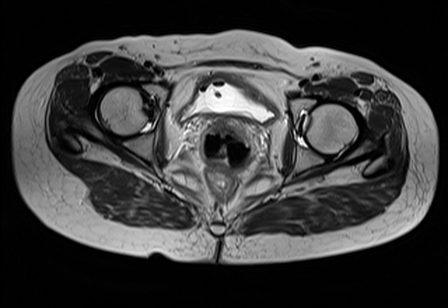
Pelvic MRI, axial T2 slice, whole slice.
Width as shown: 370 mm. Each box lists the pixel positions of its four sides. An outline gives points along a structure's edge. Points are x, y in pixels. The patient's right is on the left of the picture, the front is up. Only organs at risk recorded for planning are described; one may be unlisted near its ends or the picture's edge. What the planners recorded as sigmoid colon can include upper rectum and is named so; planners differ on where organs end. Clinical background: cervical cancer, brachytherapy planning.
Level: near the widest part of the femoral heads. Organs at risk on this image: the bladder, the rectum and both femoral heads. The bladder measures 86 x 43 mm (width x depth). The rectum is 27 x 23 mm in width and depth here.
The bladder is seen at box left=176, top=71, right=279, bottom=122.
The rectum lies at box left=206, top=171, right=237, bottom=198.
Right femoral head: box left=99, top=87, right=146, bottom=133.
The left femoral head is seen at box left=307, top=104, right=356, bottom=152.